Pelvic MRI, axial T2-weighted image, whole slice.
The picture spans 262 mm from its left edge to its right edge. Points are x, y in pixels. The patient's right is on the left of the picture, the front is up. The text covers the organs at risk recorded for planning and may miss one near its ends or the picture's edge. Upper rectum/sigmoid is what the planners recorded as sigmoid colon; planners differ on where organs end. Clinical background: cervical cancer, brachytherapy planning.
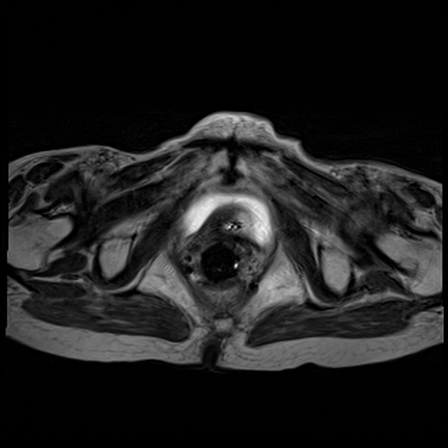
The slice passes about 2 cm caudal to the center of the femoral heads. Organs at risk on this slice: the bladder and the rectum. The bladder measures 57 x 34 mm (width x depth).
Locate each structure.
The bladder is seen at (254, 213).
The rectum lies at (223, 300).